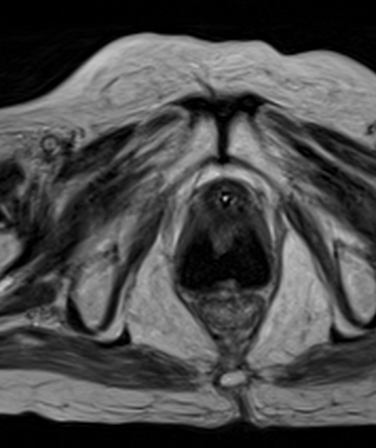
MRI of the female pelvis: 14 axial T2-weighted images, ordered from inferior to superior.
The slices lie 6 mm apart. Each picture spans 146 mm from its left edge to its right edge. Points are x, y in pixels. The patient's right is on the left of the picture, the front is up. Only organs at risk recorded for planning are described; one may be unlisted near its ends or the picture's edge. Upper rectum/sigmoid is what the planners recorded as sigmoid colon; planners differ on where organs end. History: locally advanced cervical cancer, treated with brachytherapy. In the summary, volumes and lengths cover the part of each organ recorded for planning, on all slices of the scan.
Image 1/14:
Points: rectum (222, 311).
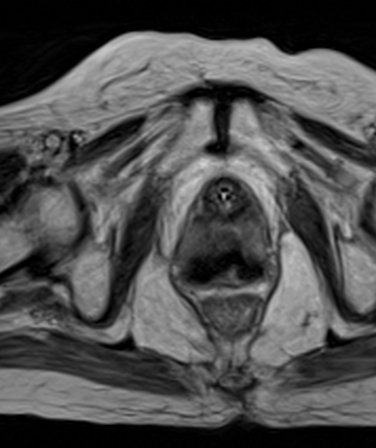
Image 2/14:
Points: rectum (231, 315).
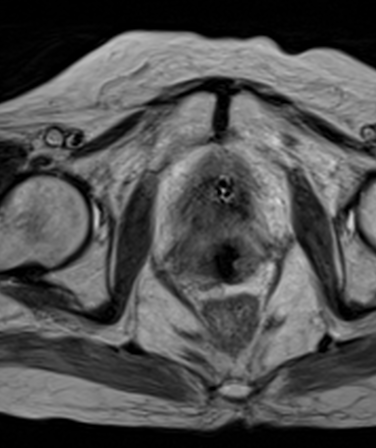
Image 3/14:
Points: rectum (231, 319).
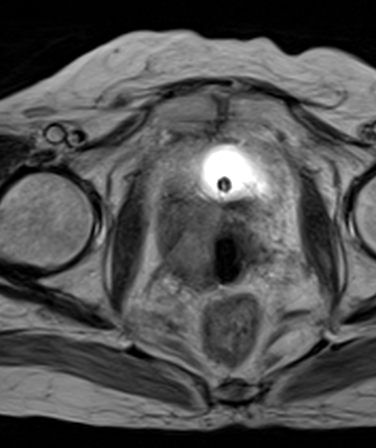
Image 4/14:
Points: urinary bladder (224, 172), rectum (229, 332). The urinary bladder is 36 x 23 mm in width and depth on this image.
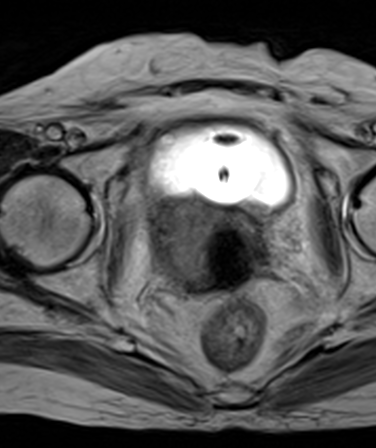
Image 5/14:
Points: urinary bladder (239, 165), rectum (231, 334). The urinary bladder is 56 x 38 mm in width and depth on this image. A gap of 33 mm separates the urinary bladder from the rectum on this image.
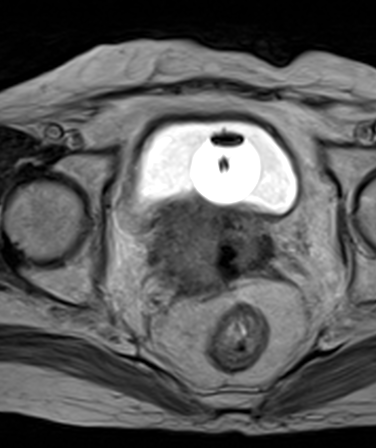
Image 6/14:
Points: urinary bladder (224, 161), rectum (237, 343), right femoral head (45, 222). The urinary bladder measures 71 x 43 mm (width x depth). The rectum is 25 x 26 mm in width and depth here. A gap of 36 mm separates the urinary bladder from the rectum on this image.
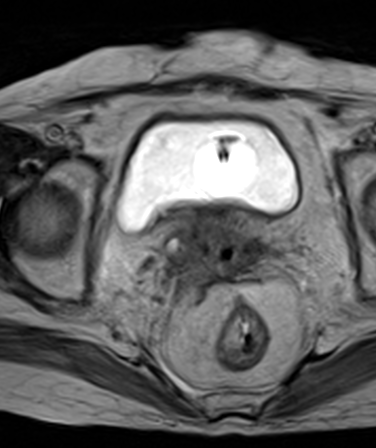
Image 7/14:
Points: urinary bladder (184, 159), rectum (243, 338), right femoral head (45, 218). The urinary bladder is 74 x 47 mm in width and depth on this image. The rectum measures 20 x 26 mm (width x depth). The urinary bladder and the rectum lie 35 mm apart at their closest.
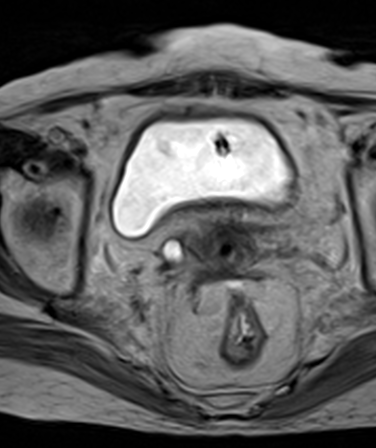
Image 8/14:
Points: urinary bladder (180, 157), rectum (243, 341), right femoral head (41, 220). The urinary bladder is 72 x 52 mm in width and depth on this image. The rectum is 18 x 28 mm in width and depth here.
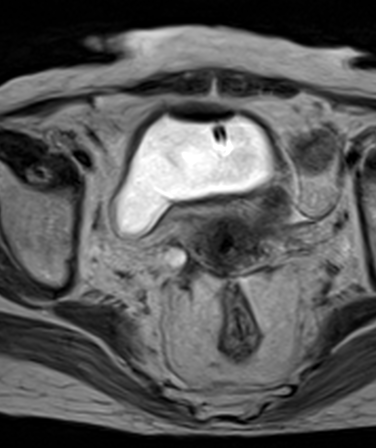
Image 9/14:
Points: urinary bladder (180, 153), rectum (241, 334).
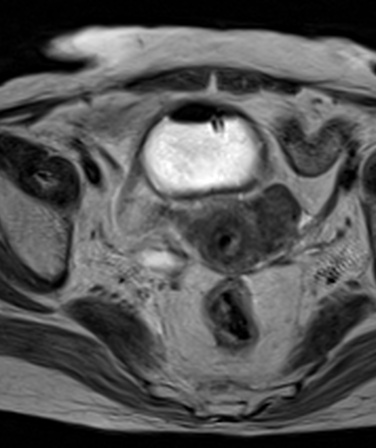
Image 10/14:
Points: urinary bladder (191, 148), rectum (229, 300). The urinary bladder is 51 x 38 mm in width and depth on this image.
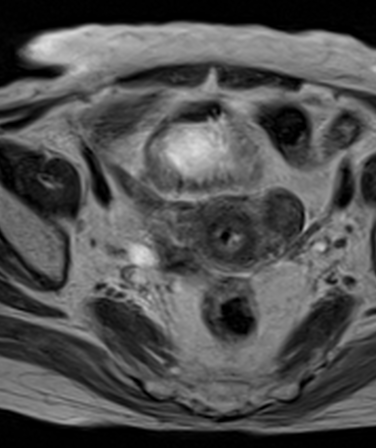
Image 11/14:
Points: urinary bladder (199, 146), rectum (229, 309). The rectum is 20 x 25 mm in width and depth here.
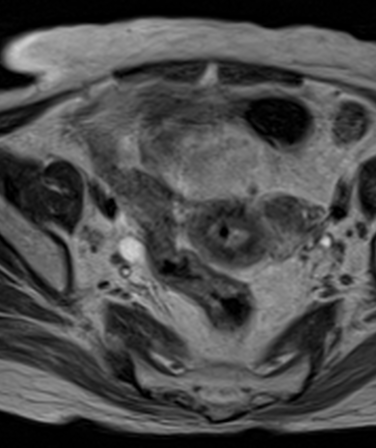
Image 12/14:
Points: upper rectum/sigmoid (281, 117). The upper rectum/sigmoid is seen across the midline.
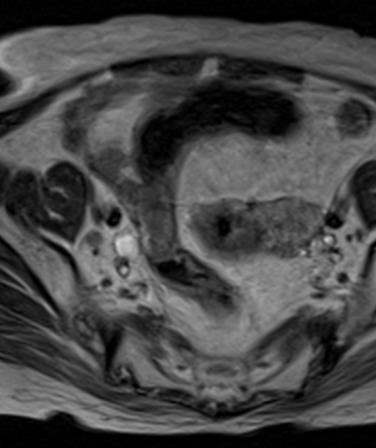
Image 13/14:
Points: upper rectum/sigmoid (176, 134). The upper rectum/sigmoid is seen across the midline.
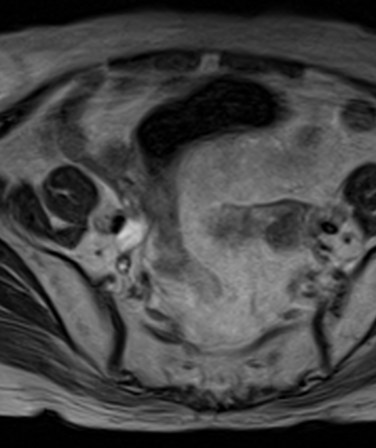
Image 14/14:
Points: upper rectum/sigmoid (146, 180). The upper rectum/sigmoid lies across the midline.
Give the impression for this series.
- Urinary bladder, as recorded: about 87 mL, 5.1 cm tall.
- The recorded part of the rectum is 6.3 cm tall, about 26 mL.
- Upper rectum/sigmoid, recorded part: about 43 mL over 1.8 cm in height.
- The rectum is deepest on image 9 (30 mm front to back).